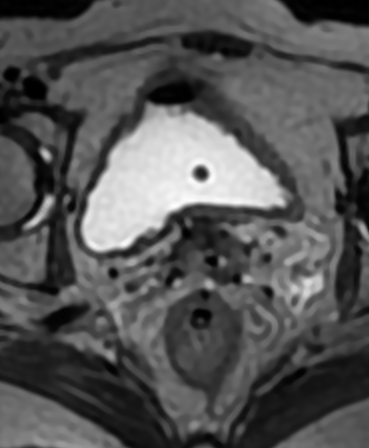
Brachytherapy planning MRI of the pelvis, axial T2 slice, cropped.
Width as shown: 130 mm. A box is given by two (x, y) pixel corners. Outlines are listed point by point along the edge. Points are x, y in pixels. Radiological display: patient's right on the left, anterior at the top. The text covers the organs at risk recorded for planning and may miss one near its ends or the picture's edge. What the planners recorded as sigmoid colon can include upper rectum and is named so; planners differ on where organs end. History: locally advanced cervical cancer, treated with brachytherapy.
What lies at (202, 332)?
Rectum.
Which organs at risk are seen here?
Organs at risk on this image: the urinary bladder and the rectum.
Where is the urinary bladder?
Box (76, 66)-(303, 257).
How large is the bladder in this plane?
The urinary bladder measures 80 x 67 mm (width x depth).
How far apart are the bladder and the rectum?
A gap of 21 mm separates the urinary bladder from the rectum on this image.